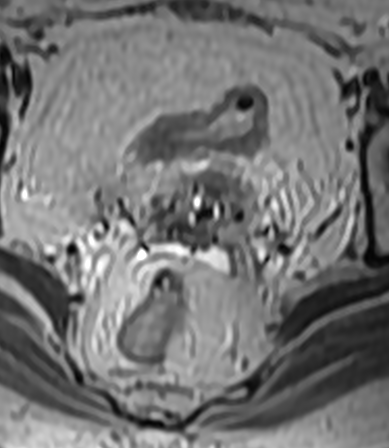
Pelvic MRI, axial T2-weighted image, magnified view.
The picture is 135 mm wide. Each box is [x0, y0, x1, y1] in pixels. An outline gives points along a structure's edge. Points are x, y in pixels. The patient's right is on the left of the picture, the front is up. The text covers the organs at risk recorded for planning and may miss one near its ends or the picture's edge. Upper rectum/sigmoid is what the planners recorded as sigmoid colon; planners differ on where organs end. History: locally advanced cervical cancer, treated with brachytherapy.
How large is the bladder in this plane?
The bladder measures 5.0 x 2.6 cm (width x depth).
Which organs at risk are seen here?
Organs at risk on this slice: the bladder and the rectum.
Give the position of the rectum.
Outline 163,267 179,273 182,277 177,317 159,354 138,358 127,354 121,346 123,327 150,294 150,281.
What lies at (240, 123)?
Bladder.
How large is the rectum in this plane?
The rectum is 2.2 x 3.3 cm in width and depth here.